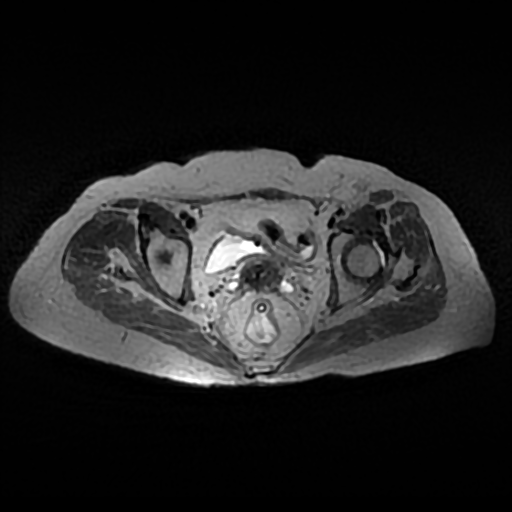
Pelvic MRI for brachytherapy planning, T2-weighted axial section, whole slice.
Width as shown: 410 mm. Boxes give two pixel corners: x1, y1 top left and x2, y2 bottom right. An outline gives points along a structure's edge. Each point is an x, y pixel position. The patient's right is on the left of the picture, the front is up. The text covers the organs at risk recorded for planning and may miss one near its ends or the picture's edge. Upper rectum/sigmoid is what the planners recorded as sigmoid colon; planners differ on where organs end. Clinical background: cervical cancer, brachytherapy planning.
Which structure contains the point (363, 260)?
Left femoral head.
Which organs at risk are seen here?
Organs at risk on this slice: the bladder, the rectum and the left femoral head.
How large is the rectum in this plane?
The rectum measures 29 x 38 mm (width x depth).
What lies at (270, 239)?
Bladder.
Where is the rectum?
Outline 259,298 267,299 272,302 278,325 278,334 276,339 267,345 254,344 247,340 243,334 243,329 250,311 250,307 252,303.
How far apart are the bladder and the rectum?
A gap of 32 mm separates the bladder from the rectum on this image.